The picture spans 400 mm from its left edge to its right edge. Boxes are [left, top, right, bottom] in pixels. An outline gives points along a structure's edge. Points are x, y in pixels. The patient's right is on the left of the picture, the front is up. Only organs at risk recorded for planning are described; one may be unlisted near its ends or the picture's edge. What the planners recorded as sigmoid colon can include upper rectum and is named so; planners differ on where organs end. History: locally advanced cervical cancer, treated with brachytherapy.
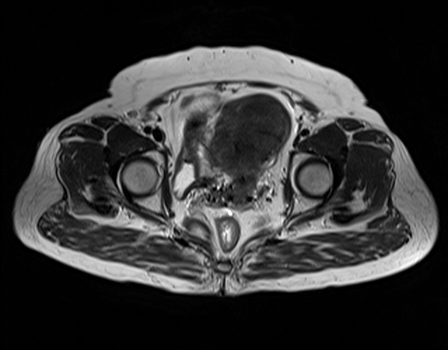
Pelvic MRI, axial T2-weighted image, full field of view.
This image is taken about 1 cm above the center of the femoral heads. The urinary bladder is 41 x 79 mm in width and depth on this image. The rectum is 21 x 30 mm in width and depth here.
The urinary bladder occupies outline 198,112 207,115 207,125 210,128 196,149 199,171 205,177 213,177 216,181 207,188 193,189 182,199 177,199 171,191 171,184 182,144 184,128 188,119.
The rectum lies at outline 219,217 231,217 238,224 237,242 230,249 224,249 220,244 216,226.
The right femoral head occupies outline 132,161 147,161 157,170 157,178 146,192 133,192 122,182 123,170.
The left femoral head lies at outline 310,163 326,165 329,168 329,184 326,189 321,193 310,193 303,189 298,184 298,175 301,170.